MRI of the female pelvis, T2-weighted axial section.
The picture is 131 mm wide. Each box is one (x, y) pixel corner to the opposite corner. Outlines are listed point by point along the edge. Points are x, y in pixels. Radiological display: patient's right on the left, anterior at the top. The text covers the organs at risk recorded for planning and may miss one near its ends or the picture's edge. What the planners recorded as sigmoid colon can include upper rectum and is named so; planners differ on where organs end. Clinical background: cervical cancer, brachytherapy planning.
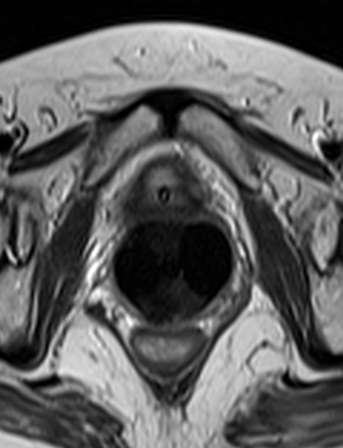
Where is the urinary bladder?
Outline 158,158 181,161 190,170 196,201 187,210 135,210 130,204 130,190 138,176.
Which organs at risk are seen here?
This slice includes the urinary bladder and the rectum.
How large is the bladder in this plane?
The urinary bladder measures 26 x 21 mm (width x depth).
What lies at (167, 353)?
Rectum.
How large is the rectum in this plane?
The rectum is 27 x 19 mm in width and depth here.